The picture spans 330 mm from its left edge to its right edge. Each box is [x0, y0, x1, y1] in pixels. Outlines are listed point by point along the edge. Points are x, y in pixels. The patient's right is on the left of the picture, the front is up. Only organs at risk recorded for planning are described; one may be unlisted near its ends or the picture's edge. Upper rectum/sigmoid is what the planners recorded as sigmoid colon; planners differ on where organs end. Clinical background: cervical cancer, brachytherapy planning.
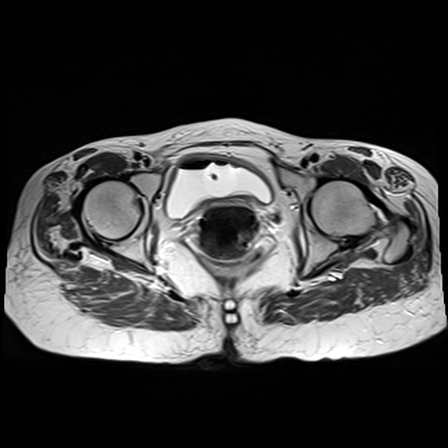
Brachytherapy planning MRI of the pelvis, T2-weighted axial section, whole slice.
The slice passes near the center of the femoral heads. Organs at risk on this image: the urinary bladder, the rectum and both femoral heads. The urinary bladder measures 79 x 49 mm (width x depth). The rectum is 51 x 27 mm in width and depth here. The urinary bladder and the rectum lie 30 mm apart at their closest.
Urinary bladder: outline 191,153 223,156 251,165 269,182 270,200 263,203 251,196 235,195 206,200 181,219 168,217 165,196 171,175 178,161.
The rectum lies at outline 262,244 266,247 266,249 259,262 245,275 234,279 226,279 216,275 199,259 202,255 205,255 213,262 227,263 238,261 256,251.
The right femoral head is seen at outline 105,181 125,184 132,191 139,212 137,221 122,237 104,237 94,233 84,217 84,200 88,192.
The left femoral head lies at outline 338,181 352,184 375,213 375,221 361,233 328,233 311,214 311,203 319,189.